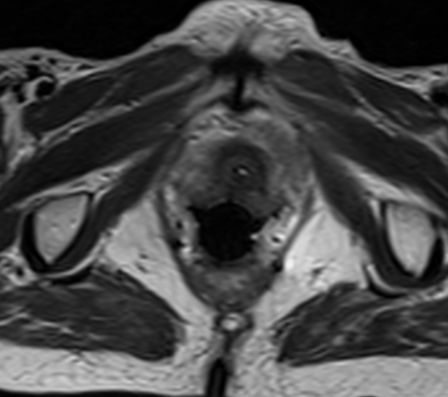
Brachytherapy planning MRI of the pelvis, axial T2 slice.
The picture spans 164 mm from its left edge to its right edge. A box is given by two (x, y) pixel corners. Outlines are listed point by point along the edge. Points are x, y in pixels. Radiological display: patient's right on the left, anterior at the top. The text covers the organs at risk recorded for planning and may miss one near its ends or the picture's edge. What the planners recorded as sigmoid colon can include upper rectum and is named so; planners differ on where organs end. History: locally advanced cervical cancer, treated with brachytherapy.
The rectum measures 27 x 16 mm (width x depth).
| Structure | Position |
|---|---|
| rectum | box (193, 264)-(266, 306) |